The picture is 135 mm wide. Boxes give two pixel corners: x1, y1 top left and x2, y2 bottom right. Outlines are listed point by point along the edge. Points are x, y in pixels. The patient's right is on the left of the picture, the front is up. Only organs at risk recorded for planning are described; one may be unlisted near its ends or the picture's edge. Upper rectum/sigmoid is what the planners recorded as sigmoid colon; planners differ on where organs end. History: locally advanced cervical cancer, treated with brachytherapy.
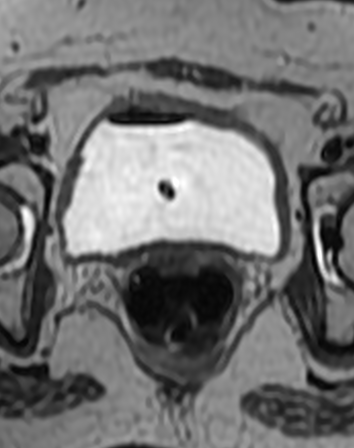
MRI of the female pelvis, axial T2-weighted image, magnified view.
This slice includes the bladder. The bladder is 8.9 x 6.3 cm in width and depth on this image.
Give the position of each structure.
The bladder occupies outline 126,95 197,103 257,130 273,146 286,175 286,249 261,257 214,245 150,245 120,257 66,257 56,226 58,193 89,130.